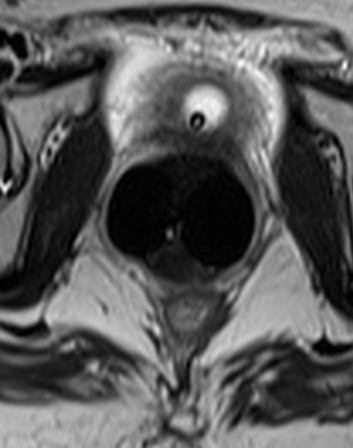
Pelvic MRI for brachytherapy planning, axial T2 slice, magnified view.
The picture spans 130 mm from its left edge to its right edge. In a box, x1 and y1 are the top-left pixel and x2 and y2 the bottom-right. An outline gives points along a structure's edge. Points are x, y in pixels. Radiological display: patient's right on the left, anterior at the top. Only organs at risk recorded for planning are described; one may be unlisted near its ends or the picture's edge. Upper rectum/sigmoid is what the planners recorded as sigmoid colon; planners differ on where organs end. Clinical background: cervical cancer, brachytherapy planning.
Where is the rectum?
Box x1=163 y1=292 x2=223 y2=339.
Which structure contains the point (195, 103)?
Urinary bladder.
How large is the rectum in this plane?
The rectum is 2.2 x 1.8 cm in width and depth here.
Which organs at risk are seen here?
Organs at risk on this image: the urinary bladder and the rectum.
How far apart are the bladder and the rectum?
The urinary bladder and the rectum lie 56 mm apart at their closest.